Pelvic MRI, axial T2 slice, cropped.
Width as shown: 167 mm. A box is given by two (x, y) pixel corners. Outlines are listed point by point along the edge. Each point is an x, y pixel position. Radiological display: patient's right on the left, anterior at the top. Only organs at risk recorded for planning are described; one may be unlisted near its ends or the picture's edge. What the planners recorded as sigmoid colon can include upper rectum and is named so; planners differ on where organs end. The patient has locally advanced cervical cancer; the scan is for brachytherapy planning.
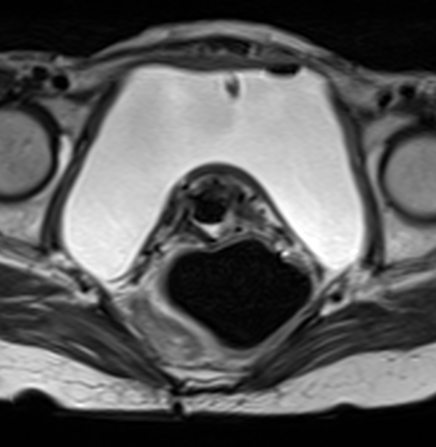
Organs at risk on this image: the bladder and the rectum. The bladder measures 12.1 x 8.5 cm (width x depth). The bladder and the rectum lie 5 mm apart at their closest.
[{"name": "bladder", "at": "box (50, 58)-(365, 279)"}, {"name": "rectum", "at": "box (144, 235)-(314, 357)"}]